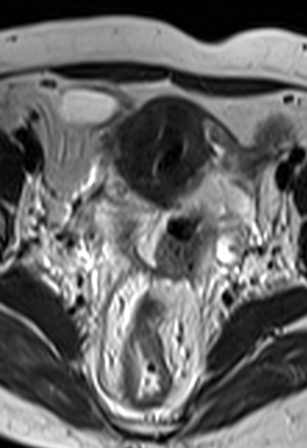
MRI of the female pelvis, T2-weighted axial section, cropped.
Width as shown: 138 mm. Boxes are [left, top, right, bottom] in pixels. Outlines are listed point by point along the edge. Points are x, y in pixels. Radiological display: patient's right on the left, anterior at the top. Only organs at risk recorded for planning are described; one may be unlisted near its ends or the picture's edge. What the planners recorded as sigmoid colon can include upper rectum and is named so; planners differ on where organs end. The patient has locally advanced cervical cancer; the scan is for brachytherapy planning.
Organs at risk on this slice: the bladder and the upper rectum/sigmoid colon. The bladder is 28 x 18 mm in width and depth on this image.
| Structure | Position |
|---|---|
| bladder | box [61, 86, 121, 124] |
| upper rectum/sigmoid colon | box [97, 278, 180, 410] |